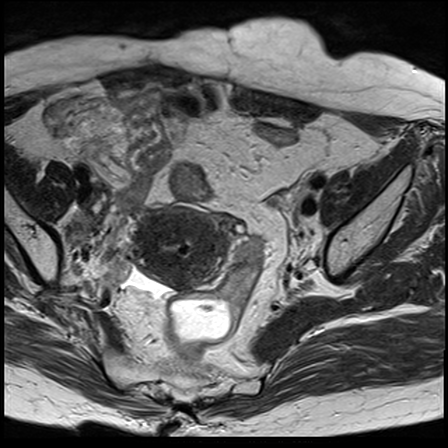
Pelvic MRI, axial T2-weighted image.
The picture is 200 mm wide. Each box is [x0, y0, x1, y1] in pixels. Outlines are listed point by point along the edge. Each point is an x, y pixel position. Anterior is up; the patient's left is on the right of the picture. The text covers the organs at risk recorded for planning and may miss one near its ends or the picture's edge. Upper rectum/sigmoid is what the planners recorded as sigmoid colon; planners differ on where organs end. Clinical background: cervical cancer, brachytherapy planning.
Level: about 4 cm above the center of the femoral heads. Organs at risk on this slice: the upper rectum/sigmoid colon. The upper rectum/sigmoid colon is seen across the midline.
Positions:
- Upper rectum/sigmoid colon: outline 254,234 259,235 265,251 237,329 210,346 198,361 182,360 165,342 165,312 171,300 182,293 216,290 227,276 240,241